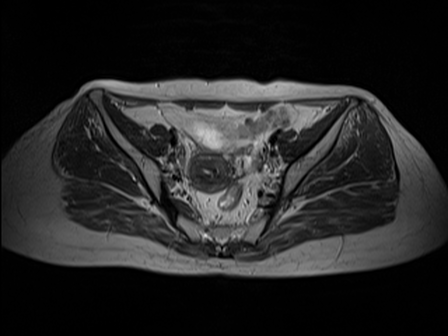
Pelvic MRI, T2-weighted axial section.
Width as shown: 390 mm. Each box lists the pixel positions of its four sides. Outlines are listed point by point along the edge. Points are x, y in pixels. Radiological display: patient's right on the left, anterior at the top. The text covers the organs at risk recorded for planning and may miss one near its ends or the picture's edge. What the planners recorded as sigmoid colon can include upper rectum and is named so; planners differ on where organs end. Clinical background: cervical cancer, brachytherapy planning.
Level: about 5.5 cm above the center of the femoral heads.
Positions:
- Urinary bladder: outline (207, 125) (216, 126) (223, 136) (223, 142) (219, 149) (213, 149) (202, 142) (202, 132)
- Rectum: outline (234, 184) (237, 184) (241, 188) (238, 200) (230, 209) (221, 209) (219, 206) (219, 199)